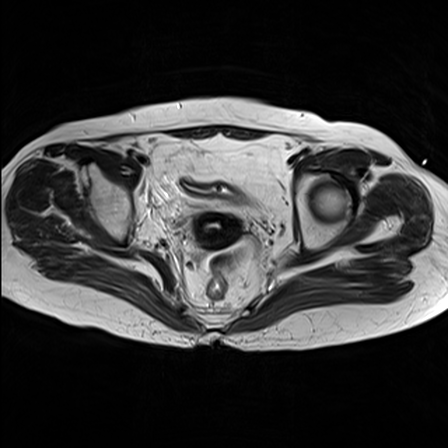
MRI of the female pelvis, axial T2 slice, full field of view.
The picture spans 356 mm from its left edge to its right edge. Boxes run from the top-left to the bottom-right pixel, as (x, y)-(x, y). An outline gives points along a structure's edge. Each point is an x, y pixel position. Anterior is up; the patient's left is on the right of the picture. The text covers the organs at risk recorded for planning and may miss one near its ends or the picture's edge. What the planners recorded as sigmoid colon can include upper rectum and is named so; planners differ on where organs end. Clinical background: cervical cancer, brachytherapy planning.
The slice passes about 1.5 cm cranial to the center of the femoral heads. Organs at risk on this image: the bladder, the rectum and the left femoral head. The bladder is 57 x 24 mm in width and depth on this image. The bladder and the rectum lie 28 mm apart at their closest.
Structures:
- Bladder: outline (182, 175) (203, 184) (206, 182) (226, 182) (241, 189) (248, 198) (248, 200) (245, 203) (235, 205) (217, 198) (203, 198) (196, 195) (191, 196) (178, 181)
- Rectum: outline (245, 240) (251, 242) (251, 249) (242, 279) (231, 291) (226, 291) (217, 303) (213, 303) (207, 297) (207, 283) (213, 277) (209, 270) (209, 261)
- Left femoral head: outline (322, 186) (338, 188) (343, 193) (342, 209) (333, 217) (321, 217) (314, 210) (314, 195)